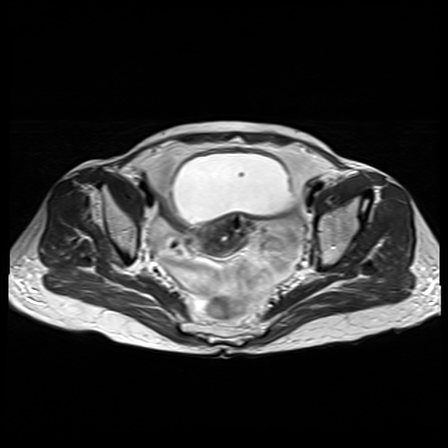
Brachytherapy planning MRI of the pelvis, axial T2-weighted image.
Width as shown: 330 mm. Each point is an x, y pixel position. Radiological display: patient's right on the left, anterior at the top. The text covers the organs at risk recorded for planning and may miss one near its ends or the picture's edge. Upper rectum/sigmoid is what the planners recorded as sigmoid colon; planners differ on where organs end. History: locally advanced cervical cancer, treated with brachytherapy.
This image is taken about 3 cm cranial to the center of the femoral heads. The urinary bladder is 9.1 x 5.9 cm in width and depth on this image. The upper rectum/sigmoid lies across the midline. The upper rectum/sigmoid comes within 7 mm of the urinary bladder.
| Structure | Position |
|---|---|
| urinary bladder | (207, 184) |
| upper rectum/sigmoid | (266, 263) |